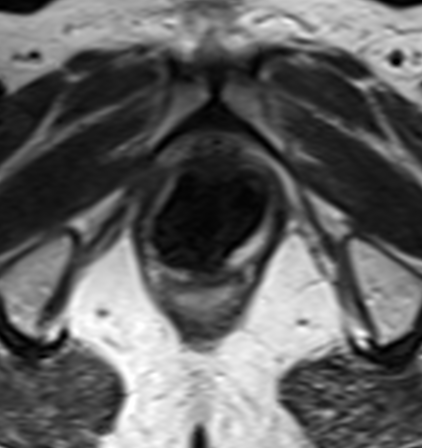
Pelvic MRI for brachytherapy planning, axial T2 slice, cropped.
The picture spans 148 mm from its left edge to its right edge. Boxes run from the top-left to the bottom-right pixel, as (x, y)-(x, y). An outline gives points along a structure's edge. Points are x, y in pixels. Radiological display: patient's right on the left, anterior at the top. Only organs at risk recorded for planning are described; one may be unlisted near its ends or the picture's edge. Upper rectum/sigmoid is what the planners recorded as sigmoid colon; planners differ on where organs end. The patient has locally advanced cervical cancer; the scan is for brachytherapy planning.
The rectum is 28 x 14 mm in width and depth here.
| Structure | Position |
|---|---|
| rectum | box (167, 279)-(246, 319) |